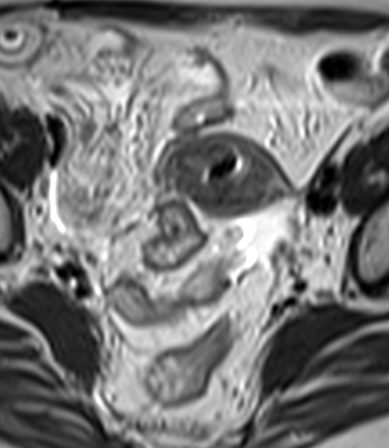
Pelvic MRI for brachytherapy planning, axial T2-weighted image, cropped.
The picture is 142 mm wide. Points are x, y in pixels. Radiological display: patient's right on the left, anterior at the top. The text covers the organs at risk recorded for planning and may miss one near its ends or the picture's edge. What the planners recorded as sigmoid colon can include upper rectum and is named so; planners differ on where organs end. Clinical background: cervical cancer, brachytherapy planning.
This slice includes the upper rectum/sigmoid colon. The upper rectum/sigmoid colon appears as three separate parts on this slice.
[{"name": "upper rectum/sigmoid colon (part 1)", "at": "(138, 303)"}, {"name": "upper rectum/sigmoid colon (part 2)", "at": "(174, 375)"}, {"name": "upper rectum/sigmoid colon (part 3)", "at": "(181, 231)"}]